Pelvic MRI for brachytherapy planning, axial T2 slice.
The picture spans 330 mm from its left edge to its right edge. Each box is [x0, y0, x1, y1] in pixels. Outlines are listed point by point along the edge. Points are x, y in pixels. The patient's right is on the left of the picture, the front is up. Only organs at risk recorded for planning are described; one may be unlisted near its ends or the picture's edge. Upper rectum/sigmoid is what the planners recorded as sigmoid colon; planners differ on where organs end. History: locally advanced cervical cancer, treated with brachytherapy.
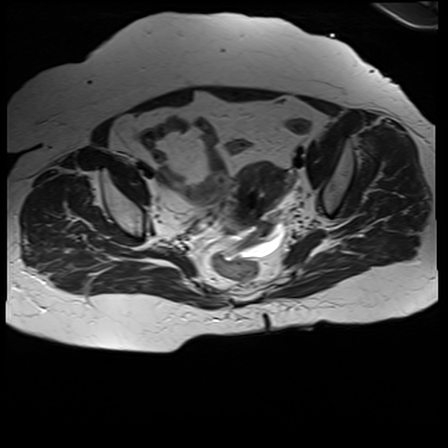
This image is taken about 4 cm above the center of the femoral heads. Organs at risk on this slice: the upper rectum/sigmoid.
Upper rectum/sigmoid: outline 266,221 270,223 272,228 262,240 228,256 224,261 254,261 258,265 256,273 248,279 234,279 219,272 214,266 216,254 220,249 254,233.